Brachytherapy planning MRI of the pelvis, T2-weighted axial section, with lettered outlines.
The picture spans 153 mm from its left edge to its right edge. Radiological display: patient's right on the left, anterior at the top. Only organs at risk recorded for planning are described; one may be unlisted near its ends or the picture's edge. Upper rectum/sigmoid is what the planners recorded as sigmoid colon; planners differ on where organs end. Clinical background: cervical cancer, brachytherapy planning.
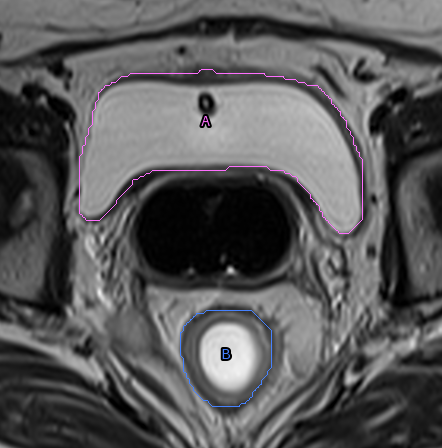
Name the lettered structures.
A: urinary bladder
B: rectum
The urinary bladder measures 98 x 57 mm (width x depth). The rectum is 32 x 34 mm in width and depth here.